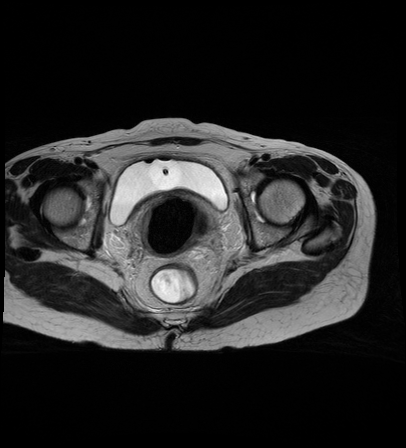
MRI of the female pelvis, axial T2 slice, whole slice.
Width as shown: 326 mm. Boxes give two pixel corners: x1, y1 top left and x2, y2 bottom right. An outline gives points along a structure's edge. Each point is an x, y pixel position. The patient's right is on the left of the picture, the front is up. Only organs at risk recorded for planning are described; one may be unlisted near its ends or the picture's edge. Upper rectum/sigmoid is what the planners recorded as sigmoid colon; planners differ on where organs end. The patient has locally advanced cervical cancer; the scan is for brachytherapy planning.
Level: about 0.5 cm cranial to the center of the femoral heads. This slice includes the urinary bladder, the rectum and both femoral heads. The urinary bladder is 97 x 56 mm in width and depth on this image. A gap of 44 mm separates the urinary bladder from the rectum on this image.
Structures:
- Urinary bladder: box x1=109 y1=156 x2=229 y2=225
- Rectum: box x1=150 y1=263 x2=196 y2=302
- Right femoral head: box x1=43 y1=186 x2=83 y2=225
- Left femoral head: box x1=258 y1=179 x2=303 y2=222